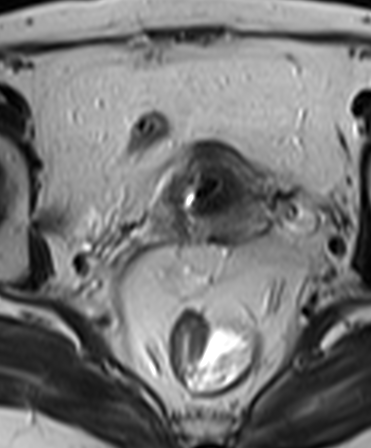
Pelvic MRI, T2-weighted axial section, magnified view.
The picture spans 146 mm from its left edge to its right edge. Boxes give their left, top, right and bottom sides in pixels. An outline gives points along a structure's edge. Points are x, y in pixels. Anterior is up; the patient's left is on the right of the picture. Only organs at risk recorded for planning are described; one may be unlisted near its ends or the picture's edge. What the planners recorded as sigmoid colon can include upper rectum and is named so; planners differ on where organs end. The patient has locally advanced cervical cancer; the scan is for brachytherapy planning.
The rectum measures 35 x 34 mm (width x depth).
[{"name": "urinary bladder", "at": "box left=127, top=111, right=168, bottom=152"}, {"name": "rectum", "at": "box left=169, top=309, right=257, bottom=394"}]